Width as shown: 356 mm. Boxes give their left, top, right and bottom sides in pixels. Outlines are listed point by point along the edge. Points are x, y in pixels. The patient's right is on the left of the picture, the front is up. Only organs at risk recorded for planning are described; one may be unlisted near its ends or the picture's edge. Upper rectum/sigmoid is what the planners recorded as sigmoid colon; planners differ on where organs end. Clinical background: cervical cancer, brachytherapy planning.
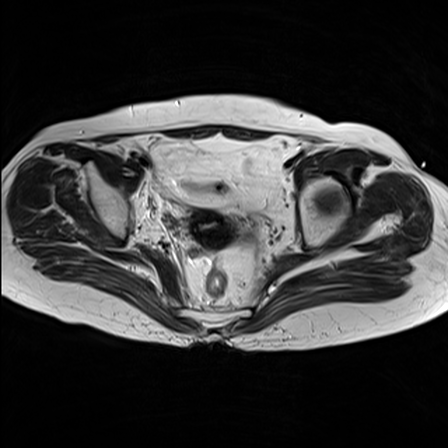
Brachytherapy planning MRI of the pelvis, axial T2 slice, full field of view.
Level: about 2 cm cranial to the center of the femoral heads. This slice includes the bladder and the rectum. The bladder measures 39 x 13 mm (width x depth).
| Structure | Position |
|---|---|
| bladder | outline (184, 179) (189, 182) (226, 182) (228, 185) (228, 191) (224, 195) (188, 191) (181, 184) |
| rectum | outline (212, 268) (220, 270) (226, 279) (226, 284) (219, 294) (210, 294) (205, 284) (205, 277) |